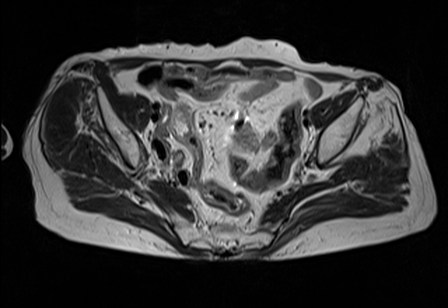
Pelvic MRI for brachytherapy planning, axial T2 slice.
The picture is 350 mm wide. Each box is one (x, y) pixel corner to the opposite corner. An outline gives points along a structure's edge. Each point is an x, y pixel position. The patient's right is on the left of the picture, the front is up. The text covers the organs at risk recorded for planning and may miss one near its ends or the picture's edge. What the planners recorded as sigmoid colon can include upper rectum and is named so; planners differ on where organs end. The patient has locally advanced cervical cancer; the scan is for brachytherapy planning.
The slice passes about 4.5 cm cranial to the center of the femoral heads. The upper rectum/sigmoid is seen across the midline.
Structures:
- Upper rectum/sigmoid: outline 202,182 217,185 233,195 244,195 248,200 248,207 244,212 233,213 223,207 205,202 199,193 199,185